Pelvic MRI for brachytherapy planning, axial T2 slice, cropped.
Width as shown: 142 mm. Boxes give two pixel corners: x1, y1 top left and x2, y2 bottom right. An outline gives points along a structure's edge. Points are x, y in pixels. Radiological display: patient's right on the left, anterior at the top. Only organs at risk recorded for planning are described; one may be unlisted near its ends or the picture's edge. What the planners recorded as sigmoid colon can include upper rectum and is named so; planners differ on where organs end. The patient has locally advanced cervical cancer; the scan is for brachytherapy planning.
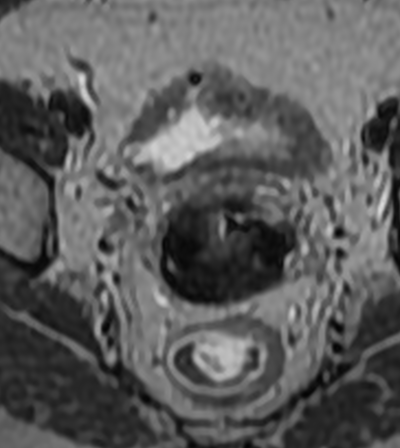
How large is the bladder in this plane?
The bladder is 75 x 41 mm in width and depth on this image.
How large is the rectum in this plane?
The rectum measures 43 x 32 mm (width x depth).
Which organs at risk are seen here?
Organs at risk on this image: the bladder and the rectum.
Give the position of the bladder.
Box x1=121 y1=66 x2=331 y2=179.
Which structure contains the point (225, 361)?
Rectum.